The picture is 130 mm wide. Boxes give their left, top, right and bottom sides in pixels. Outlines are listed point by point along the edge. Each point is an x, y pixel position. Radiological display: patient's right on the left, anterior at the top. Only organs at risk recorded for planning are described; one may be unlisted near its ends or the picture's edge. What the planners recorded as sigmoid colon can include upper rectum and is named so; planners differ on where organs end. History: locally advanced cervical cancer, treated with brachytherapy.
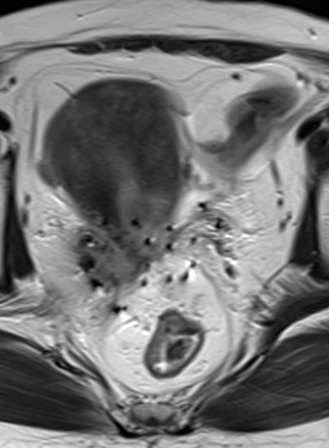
MRI of the female pelvis, T2-weighted axial section.
The rectum measures 24 x 26 mm (width x depth).
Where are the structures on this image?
The rectum occupies outline (169, 312) (180, 314) (200, 325) (203, 330) (203, 341) (198, 352) (176, 374) (156, 375) (149, 370) (145, 354) (160, 318).